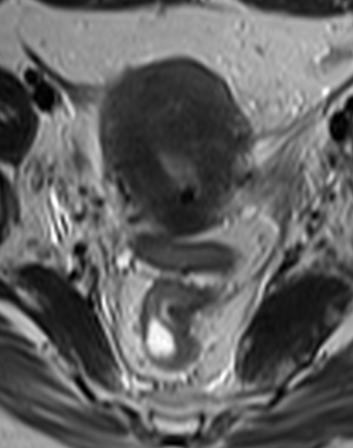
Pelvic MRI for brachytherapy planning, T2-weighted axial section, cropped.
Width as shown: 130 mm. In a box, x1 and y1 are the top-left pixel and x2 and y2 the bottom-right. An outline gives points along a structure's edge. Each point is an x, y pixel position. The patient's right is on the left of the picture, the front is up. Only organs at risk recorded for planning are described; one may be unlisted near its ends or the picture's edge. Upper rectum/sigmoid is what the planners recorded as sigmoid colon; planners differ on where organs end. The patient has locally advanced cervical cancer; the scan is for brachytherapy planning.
This slice cuts the upper rectum/sigmoid colon in two places.
The upper rectum/sigmoid colon (part 1) lies at box x1=133 y1=235 x2=237 y2=274.
Upper rectum/sigmoid colon (part 2): box x1=143 y1=279 x2=210 y2=366.